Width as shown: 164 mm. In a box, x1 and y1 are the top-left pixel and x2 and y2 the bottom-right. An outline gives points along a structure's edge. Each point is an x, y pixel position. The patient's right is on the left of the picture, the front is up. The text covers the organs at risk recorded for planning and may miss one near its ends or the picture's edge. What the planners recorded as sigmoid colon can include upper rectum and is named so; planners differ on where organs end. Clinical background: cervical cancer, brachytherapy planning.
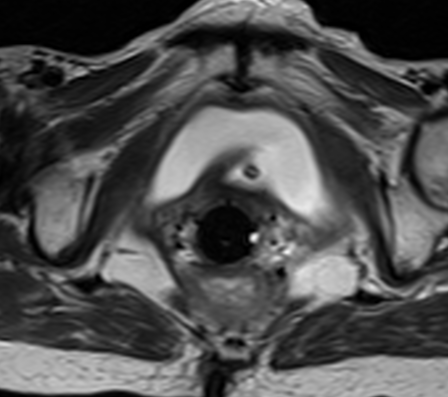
Pelvic MRI, axial T2-weighted image, cropped.
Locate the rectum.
Outline 204,268 225,276 255,273 265,278 268,292 260,307 255,310 228,310 215,305 196,284 196,276.
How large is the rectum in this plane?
The rectum measures 27 x 16 mm (width x depth).
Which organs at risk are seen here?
Organs at risk on this slice: the bladder and the rectum.
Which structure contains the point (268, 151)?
Bladder.
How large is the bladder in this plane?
The bladder is 76 x 47 mm in width and depth on this image.